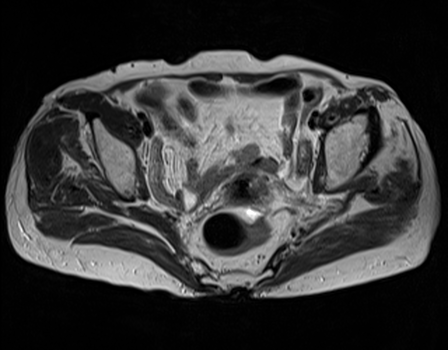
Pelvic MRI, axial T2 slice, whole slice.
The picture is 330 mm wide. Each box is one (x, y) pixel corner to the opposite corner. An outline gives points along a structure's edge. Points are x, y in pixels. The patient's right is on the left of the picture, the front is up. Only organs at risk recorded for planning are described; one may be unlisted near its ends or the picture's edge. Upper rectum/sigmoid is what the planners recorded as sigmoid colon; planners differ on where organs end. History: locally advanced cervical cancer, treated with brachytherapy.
Level: about 3 cm cranial to the center of the femoral heads. The urinary bladder measures 7 x 9 mm (width x depth).
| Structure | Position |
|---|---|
| urinary bladder | box (225, 120) to (234, 132) |
| rectum | box (197, 206) to (269, 257) |